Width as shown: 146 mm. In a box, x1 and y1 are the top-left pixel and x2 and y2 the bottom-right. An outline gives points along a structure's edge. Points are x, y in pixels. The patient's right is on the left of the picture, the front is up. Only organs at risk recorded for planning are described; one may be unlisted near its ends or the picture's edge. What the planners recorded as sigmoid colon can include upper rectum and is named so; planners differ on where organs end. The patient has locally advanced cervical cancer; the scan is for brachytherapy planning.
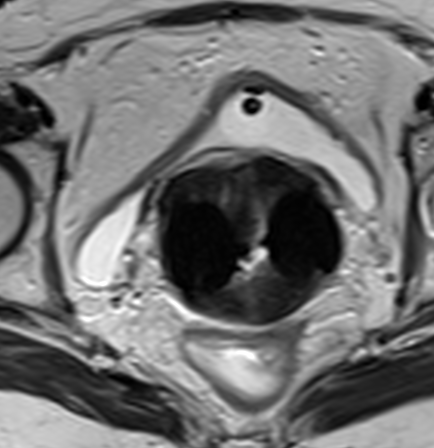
Brachytherapy planning MRI of the pelvis, T2-weighted axial section, cropped.
Organs at risk on this slice: the urinary bladder and the rectum. The urinary bladder is 103 x 73 mm in width and depth on this image. The rectum measures 42 x 30 mm (width x depth). A gap of 26 mm separates the urinary bladder from the rectum on this image.
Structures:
- Urinary bladder: outline 228,72 274,75 345,136 376,170 376,210 360,216 345,195 299,155 259,145 213,145 182,161 158,185 139,219 121,281 112,287 84,287 75,278 75,250 84,231 201,118
- Rectum: outline 299,321 305,330 293,351 290,379 278,397 259,407 238,403 216,385 188,357 182,336 188,324 204,333 228,330 259,336